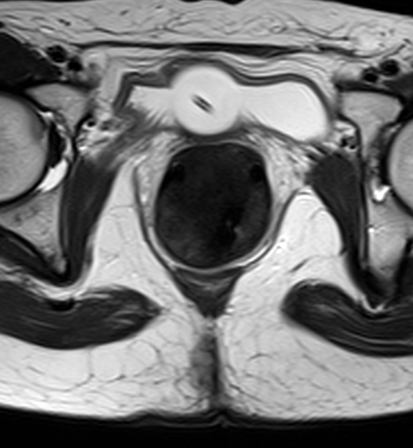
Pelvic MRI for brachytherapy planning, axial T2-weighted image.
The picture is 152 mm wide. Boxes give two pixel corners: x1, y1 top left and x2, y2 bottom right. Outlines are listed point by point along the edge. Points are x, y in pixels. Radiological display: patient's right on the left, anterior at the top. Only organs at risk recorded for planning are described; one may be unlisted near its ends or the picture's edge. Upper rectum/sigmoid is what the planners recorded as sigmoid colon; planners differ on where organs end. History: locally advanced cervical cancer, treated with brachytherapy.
Organs at risk on this image: the bladder and the rectum. The rectum is 26 x 16 mm in width and depth here.
Positions:
- Bladder: box x1=117 y1=58 x2=332 y2=142
- Rectum: box x1=175 y1=266 x2=243 y2=308